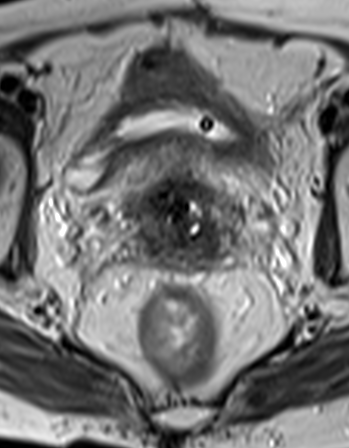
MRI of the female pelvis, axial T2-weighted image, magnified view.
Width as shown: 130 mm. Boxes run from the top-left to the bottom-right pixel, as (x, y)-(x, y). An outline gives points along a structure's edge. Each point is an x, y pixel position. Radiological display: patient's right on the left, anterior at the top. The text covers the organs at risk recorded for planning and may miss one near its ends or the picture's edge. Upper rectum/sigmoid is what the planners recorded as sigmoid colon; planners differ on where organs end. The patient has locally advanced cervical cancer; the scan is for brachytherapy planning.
The bladder measures 74 x 58 mm (width x depth). The rectum is 28 x 37 mm in width and depth here.
The bladder is seen at outline (162, 41) (187, 51) (218, 79) (256, 135) (256, 150) (246, 159) (225, 159) (200, 138) (162, 135) (131, 144) (97, 194) (72, 194) (60, 181) (60, 169) (113, 107) (131, 60).
The rectum is seen at box (140, 286)-(213, 384).